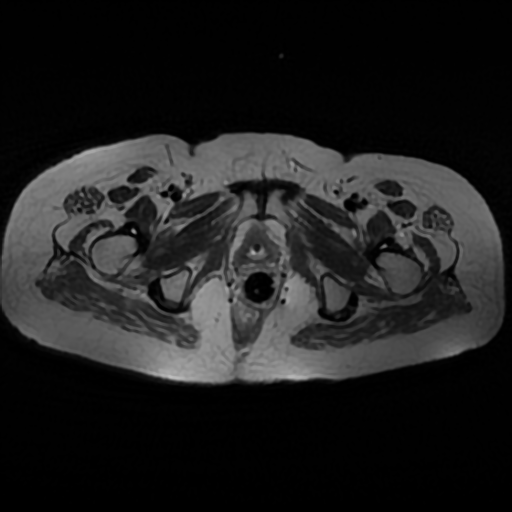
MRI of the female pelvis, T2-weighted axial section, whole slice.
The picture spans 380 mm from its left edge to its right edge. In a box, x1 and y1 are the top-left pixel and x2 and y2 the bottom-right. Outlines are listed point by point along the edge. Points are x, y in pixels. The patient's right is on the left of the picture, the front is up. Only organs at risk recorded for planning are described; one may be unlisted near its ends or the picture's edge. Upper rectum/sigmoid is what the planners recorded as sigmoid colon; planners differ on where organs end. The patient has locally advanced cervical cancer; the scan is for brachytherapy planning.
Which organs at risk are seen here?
Organs at risk on this slice: the urinary bladder and the rectum.
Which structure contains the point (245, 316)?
Rectum.
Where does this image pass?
The slice passes about 2.5 cm caudal to the center of the femoral heads.
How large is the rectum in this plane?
The rectum is 2.0 x 2.5 cm in width and depth here.
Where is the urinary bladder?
Box x1=236 y1=225 x2=278 y2=259.